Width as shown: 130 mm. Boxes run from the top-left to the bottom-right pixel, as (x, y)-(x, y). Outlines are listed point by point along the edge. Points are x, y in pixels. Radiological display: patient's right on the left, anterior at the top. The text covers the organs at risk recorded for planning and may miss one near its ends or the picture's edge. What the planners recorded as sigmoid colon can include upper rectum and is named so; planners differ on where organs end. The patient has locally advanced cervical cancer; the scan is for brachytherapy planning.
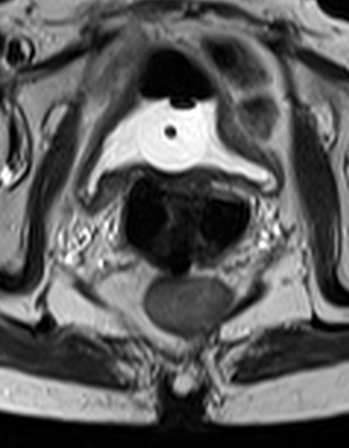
Pelvic MRI for brachytherapy planning, axial T2-weighted image.
Organs at risk on this image: the urinary bladder and the rectum. The urinary bladder measures 79 x 61 mm (width x depth).
Structures:
- Urinary bladder: outline (154, 45) (183, 45) (215, 74) (233, 104) (239, 130) (280, 168) (283, 183) (277, 189) (248, 186) (198, 165) (163, 171) (130, 163) (92, 207) (74, 198) (80, 154) (118, 107)
- Rectum: outline (160, 277) (218, 277) (230, 289) (230, 307) (210, 330) (177, 333) (145, 309) (145, 292)